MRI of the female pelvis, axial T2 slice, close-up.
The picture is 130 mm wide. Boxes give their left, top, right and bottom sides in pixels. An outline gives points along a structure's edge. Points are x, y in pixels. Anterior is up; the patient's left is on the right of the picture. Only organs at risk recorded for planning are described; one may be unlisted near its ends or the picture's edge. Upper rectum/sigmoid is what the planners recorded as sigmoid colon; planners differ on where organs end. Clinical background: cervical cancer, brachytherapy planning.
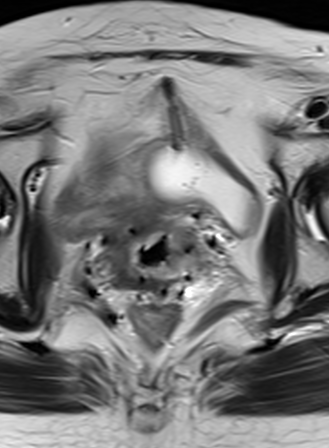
The bladder measures 82 x 66 mm (width x depth). The rectum is 21 x 18 mm in width and depth here. A gap of 31 mm separates the bladder from the rectum on this image.
Structures:
- Bladder: outline (163, 77) (176, 80) (180, 98) (254, 187) (261, 205) (258, 231) (241, 236) (209, 205) (174, 203) (87, 240) (57, 236) (60, 198) (93, 138) (113, 129)
- Rectum: outline (163, 303) (180, 305) (182, 314) (165, 339) (160, 345) (153, 346) (145, 343) (140, 336) (129, 312) (138, 305)